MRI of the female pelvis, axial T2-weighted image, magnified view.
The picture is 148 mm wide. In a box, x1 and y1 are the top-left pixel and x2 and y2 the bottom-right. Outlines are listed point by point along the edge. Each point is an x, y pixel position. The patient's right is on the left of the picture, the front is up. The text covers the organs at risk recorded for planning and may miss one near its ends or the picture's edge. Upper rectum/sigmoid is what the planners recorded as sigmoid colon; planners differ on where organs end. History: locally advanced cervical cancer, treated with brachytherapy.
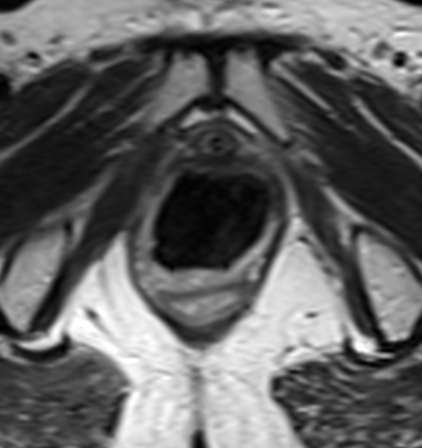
The rectum is 3.1 x 1.4 cm in width and depth here.
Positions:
- Rectum: box x1=162 y1=285 x2=249 y2=325